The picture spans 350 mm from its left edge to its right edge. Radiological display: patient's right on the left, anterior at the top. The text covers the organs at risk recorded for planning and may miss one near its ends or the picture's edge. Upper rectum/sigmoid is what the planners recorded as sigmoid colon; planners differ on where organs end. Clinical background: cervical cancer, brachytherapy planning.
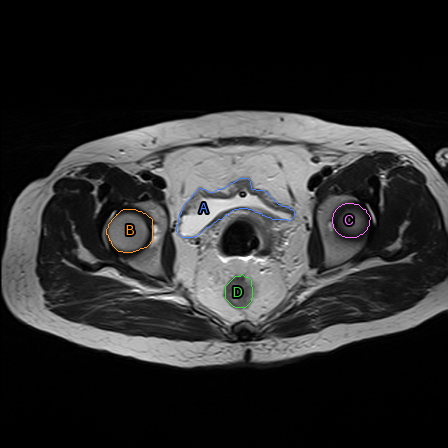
MRI of the female pelvis, axial T2-weighted image, with some structures outlined and lettered.
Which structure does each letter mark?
A: bladder
B: right femoral head
C: left femoral head
D: rectum
Level: about 1.5 cm above the center of the femoral heads.